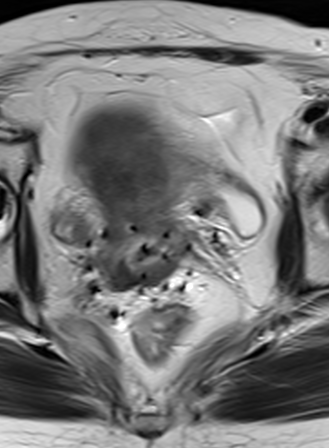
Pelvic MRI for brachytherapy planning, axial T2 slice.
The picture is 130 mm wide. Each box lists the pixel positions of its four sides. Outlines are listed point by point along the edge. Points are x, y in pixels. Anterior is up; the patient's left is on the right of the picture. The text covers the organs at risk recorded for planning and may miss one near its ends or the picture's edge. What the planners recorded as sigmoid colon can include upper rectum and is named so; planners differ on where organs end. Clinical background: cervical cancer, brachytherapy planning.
The rectum is 25 x 24 mm in width and depth here. The bladder and the rectum lie 34 mm apart at their closest. The bladder appears as two separate parts on this slice.
The bladder (part 1) occupies box left=53, top=212, right=88, bottom=240.
The bladder (part 2) occupies box left=217, top=174, right=264, bottom=236.
The rectum occupies box left=129, top=301, right=191, bottom=361.